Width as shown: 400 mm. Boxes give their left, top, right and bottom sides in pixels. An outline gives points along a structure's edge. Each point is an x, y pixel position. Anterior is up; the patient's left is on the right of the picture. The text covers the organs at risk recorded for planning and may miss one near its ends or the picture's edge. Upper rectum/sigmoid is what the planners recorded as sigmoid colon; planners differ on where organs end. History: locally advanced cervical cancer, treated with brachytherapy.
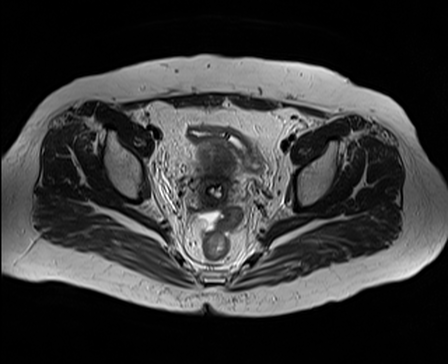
Brachytherapy planning MRI of the pelvis, axial T2 slice.
Level: about 3.5 cm above the center of the femoral heads. The bladder measures 69 x 41 mm (width x depth). The upper rectum/sigmoid is seen across the midline.
On this image:
- Bladder: outline (188, 126) (219, 126) (237, 130) (261, 163) (261, 168) (258, 171) (249, 170) (245, 165) (238, 151) (226, 143) (213, 139) (198, 140) (189, 139) (185, 135) (185, 129)
- Upper rectum/sigmoid: box left=202, top=206, right=243, bottom=259